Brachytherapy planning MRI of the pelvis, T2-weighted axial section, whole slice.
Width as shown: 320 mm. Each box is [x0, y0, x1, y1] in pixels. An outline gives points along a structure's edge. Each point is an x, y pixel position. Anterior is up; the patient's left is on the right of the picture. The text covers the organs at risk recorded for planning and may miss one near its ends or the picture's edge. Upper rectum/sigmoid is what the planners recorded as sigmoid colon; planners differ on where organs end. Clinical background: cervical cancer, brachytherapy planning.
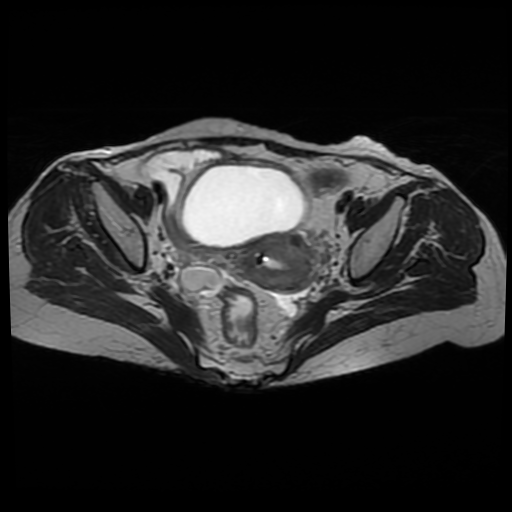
Level: about 4 cm cranial to the center of the femoral heads. This slice includes the bladder and the upper rectum/sigmoid. The upper rectum/sigmoid is seen to the patient's right of the midline.
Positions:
- Bladder: box [180, 160, 310, 248]
- Upper rectum/sigmoid: box [218, 285, 255, 348]